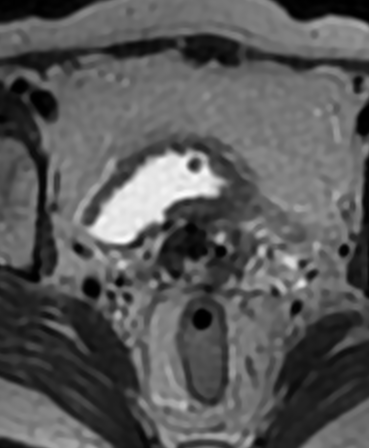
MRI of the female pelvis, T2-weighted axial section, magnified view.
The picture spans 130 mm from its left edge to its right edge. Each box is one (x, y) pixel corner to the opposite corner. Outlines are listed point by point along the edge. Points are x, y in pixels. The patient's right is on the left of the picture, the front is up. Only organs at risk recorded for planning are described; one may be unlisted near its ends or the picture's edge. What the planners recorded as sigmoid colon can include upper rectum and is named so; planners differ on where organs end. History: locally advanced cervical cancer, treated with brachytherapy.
The bladder is 6.6 x 3.9 cm in width and depth on this image.
The bladder lies at outline 178,136 200,136 228,148 256,190 240,216 186,212 134,246 104,244 72,226 70,216 106,158 120,160.
The rectum lies at outline 196,298 214,302 226,322 226,386 214,400 192,394 180,352 184,308.